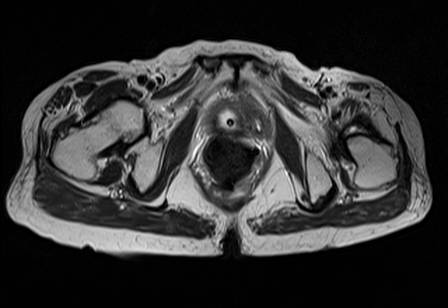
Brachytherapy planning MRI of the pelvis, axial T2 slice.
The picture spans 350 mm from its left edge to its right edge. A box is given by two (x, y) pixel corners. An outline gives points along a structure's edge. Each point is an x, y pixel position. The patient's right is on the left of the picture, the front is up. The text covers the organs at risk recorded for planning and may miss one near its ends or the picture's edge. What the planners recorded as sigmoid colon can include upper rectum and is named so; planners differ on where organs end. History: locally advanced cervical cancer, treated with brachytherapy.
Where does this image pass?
This image is taken about 2 cm caudal to the center of the femoral heads.
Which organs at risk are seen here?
Organs at risk on this image: the urinary bladder and the rectum.
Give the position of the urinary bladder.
Outline (238, 95) (251, 95) (254, 98) (269, 123) (269, 130) (265, 135) (217, 132) (209, 125) (210, 112) (223, 101).
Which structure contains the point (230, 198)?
Rectum.
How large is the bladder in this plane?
The urinary bladder measures 48 x 32 mm (width x depth).